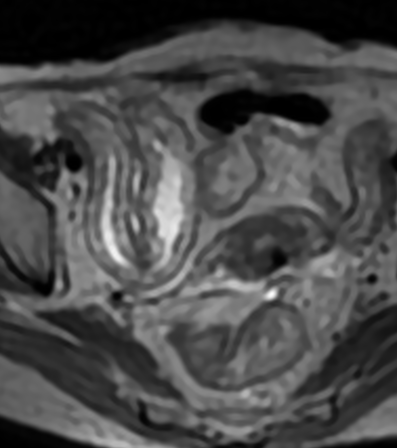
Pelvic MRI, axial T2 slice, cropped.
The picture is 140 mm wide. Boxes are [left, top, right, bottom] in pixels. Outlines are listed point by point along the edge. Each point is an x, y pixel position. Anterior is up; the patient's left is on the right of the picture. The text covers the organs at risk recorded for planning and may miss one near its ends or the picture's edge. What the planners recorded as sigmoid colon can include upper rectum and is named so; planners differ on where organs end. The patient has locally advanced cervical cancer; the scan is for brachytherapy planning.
This slice includes the rectum. The rectum measures 48 x 32 mm (width x depth).
The rectum is seen at box [174, 296, 308, 385].